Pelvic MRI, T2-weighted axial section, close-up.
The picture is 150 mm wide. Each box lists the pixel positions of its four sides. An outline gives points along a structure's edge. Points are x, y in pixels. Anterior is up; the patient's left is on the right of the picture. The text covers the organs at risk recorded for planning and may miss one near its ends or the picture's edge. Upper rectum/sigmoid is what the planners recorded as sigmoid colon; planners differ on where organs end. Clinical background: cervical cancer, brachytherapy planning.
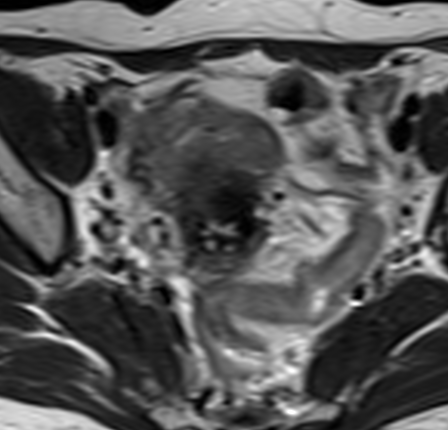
This slice includes the upper rectum/sigmoid. The upper rectum/sigmoid lies across the midline.
[{"name": "upper rectum/sigmoid", "at": "outline (356, 211) (381, 220) (381, 236) (359, 270) (313, 319) (242, 313) (239, 319) (264, 347) (264, 366) (248, 375) (227, 375) (202, 335) (202, 291) (217, 282) (273, 288) (298, 279) (304, 264) (316, 264) (335, 248)"}]